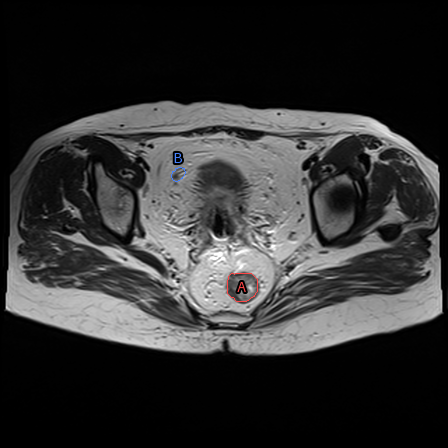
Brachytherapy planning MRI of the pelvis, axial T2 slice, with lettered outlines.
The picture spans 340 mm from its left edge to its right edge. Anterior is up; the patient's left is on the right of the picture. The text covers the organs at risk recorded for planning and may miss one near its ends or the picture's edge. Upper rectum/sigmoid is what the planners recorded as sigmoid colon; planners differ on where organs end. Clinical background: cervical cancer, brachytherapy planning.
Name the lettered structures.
A: rectum
B: urinary bladder
This image is taken about 2 cm cranial to the center of the femoral heads. The urinary bladder measures 1.2 x 1.2 cm (width x depth).